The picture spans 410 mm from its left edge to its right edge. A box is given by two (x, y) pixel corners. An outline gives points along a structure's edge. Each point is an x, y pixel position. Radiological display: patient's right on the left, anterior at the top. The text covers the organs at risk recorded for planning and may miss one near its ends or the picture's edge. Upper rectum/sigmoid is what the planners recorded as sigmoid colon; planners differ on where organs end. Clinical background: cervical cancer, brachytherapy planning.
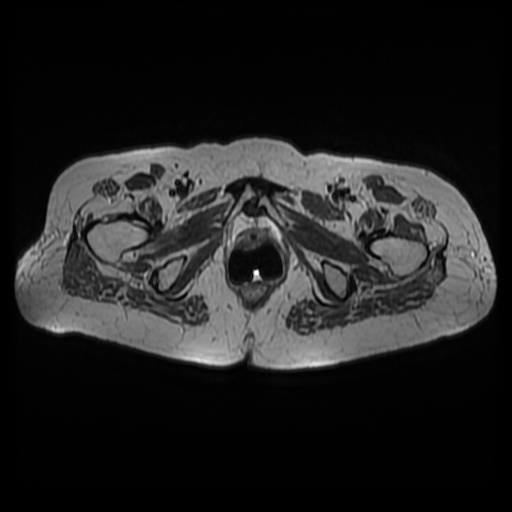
Pelvic MRI for brachytherapy planning, axial T2 slice, whole slice.
This image is taken about 2.5 cm below the center of the femoral heads. The rectum is 22 x 14 mm in width and depth here.
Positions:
- Rectum: outline (244, 287) (248, 289) (254, 287) (264, 287) (267, 291) (258, 303) (252, 304) (245, 300) (241, 294) (241, 290)